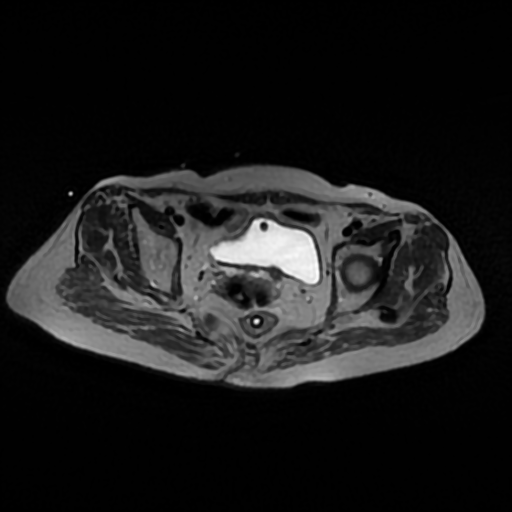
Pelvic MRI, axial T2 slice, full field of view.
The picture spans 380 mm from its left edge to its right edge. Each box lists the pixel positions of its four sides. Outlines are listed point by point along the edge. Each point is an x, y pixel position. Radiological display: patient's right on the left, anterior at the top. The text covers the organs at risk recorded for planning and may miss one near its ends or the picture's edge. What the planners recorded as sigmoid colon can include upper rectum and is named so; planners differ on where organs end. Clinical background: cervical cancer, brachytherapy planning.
Level: about 1.5 cm above the center of the femoral heads. The bladder is 84 x 55 mm in width and depth on this image. The rectum is 27 x 20 mm in width and depth here. A gap of 30 mm separates the bladder from the rectum on this image.
The bladder is seen at outline (259, 212) (269, 212) (280, 222) (304, 227) (313, 234) (320, 265) (317, 284) (310, 285) (268, 268) (225, 265) (210, 257) (208, 250) (213, 243) (240, 233) (251, 216).
Rectum: outline (251, 311) (270, 312) (275, 315) (276, 322) (262, 335) (258, 337) (250, 336) (246, 334) (241, 328) (240, 318) (241, 316).
The left femoral head lies at outline (353, 260) (363, 260) (367, 262) (370, 267) (370, 278) (361, 285) (351, 283) (346, 274) (346, 268).